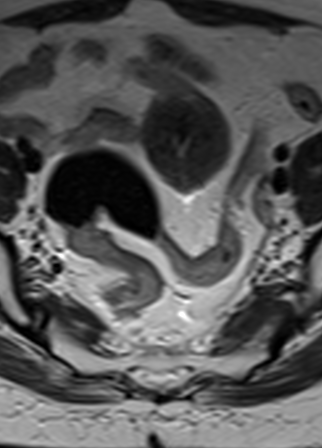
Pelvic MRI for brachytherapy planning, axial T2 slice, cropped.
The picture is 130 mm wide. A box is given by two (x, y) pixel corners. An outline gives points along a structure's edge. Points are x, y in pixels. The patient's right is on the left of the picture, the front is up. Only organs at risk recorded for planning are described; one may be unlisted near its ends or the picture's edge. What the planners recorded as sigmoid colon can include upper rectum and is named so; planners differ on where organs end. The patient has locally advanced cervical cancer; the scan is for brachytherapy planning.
The upper rectum/sigmoid colon is seen to the patient's right of the midline.
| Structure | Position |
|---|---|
| upper rectum/sigmoid colon | outline (77, 222) (96, 225) (117, 248) (148, 261) (161, 275) (161, 290) (151, 304) (135, 314) (119, 314) (111, 306) (109, 293) (130, 283) (122, 272) (82, 256) (69, 243) (69, 230) |